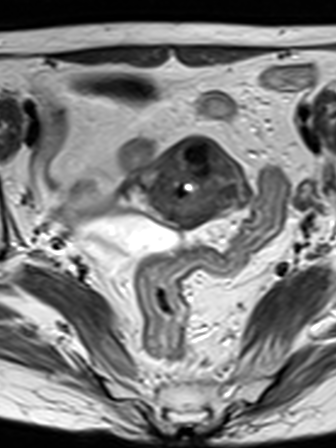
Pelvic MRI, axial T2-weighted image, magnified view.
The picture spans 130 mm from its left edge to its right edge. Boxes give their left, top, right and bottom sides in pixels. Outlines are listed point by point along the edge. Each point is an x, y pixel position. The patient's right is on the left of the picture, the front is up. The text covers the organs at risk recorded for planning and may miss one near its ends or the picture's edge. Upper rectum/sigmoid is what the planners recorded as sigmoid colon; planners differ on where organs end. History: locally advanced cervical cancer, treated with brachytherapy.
Organs at risk on this slice: the upper rectum/sigmoid. The upper rectum/sigmoid is seen across the midline.
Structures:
- Upper rectum/sigmoid: outline (268, 168) (280, 168) (287, 178) (282, 231) (253, 253) (234, 275) (217, 275) (200, 268) (188, 273) (180, 285) (185, 309) (180, 353) (173, 360) (149, 355) (141, 345) (141, 314) (134, 302) (139, 265) (149, 256) (178, 246) (217, 246) (226, 251) (251, 219) (260, 175)